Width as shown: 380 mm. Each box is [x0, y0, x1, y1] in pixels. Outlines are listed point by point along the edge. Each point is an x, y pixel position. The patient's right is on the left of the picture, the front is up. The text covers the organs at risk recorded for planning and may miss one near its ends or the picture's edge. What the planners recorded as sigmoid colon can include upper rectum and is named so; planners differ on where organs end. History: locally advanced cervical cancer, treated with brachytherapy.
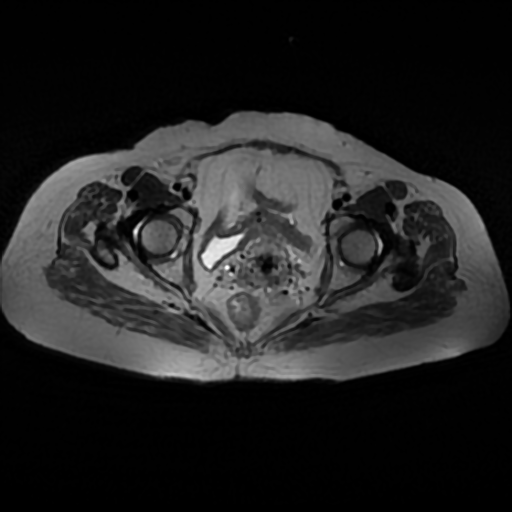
Pelvic MRI, axial T2 slice, whole slice.
The slice passes about 1 cm above the center of the femoral heads. This slice includes the bladder, the rectum and both femoral heads. The rectum measures 2.4 x 3.0 cm (width x depth).
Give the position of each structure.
The bladder is seen at outline 255,189 266,200 276,199 291,204 289,211 270,208 268,213 310,236 309,248 299,250 276,234 260,233 212,268 203,268 197,253 215,213 221,212 222,226 229,230 255,209 252,200.
The rectum lies at box [228, 292, 259, 331].
The right femoral head occupies box [141, 218, 178, 252].
Left femoral head: box [340, 230, 375, 261].